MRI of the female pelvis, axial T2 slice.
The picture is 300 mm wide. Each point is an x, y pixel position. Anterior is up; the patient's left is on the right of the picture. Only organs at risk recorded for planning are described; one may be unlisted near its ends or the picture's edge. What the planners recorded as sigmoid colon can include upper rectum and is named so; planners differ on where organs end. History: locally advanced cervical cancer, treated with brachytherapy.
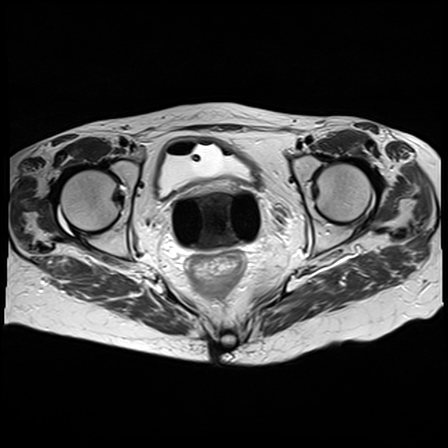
The slice passes about 1 cm cranial to the center of the femoral heads. The rectum is 4.3 x 3.4 cm in width and depth here. A gap of 40 mm separates the bladder from the rectum on this image.
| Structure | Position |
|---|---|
| bladder | (184, 160) |
| rectum | (214, 275) |
| right femoral head | (87, 198) |
| left femoral head | (345, 192) |